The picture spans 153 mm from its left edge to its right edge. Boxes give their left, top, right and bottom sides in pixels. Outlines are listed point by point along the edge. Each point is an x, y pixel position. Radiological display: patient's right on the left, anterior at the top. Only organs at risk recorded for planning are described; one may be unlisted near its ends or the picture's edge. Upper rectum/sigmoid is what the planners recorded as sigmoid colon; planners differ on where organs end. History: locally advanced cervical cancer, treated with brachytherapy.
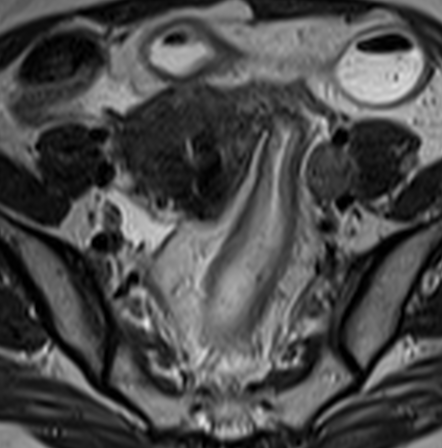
Pelvic MRI, axial T2-weighted image, cropped.
This slice includes the upper rectum/sigmoid colon.
The upper rectum/sigmoid colon lies at outline (279, 112) (285, 112) (301, 127) (304, 172) (279, 247) (270, 295) (251, 330) (235, 345) (206, 348) (197, 339) (197, 307) (206, 270) (219, 244) (241, 222) (241, 213) (257, 191) (273, 143) (273, 118).